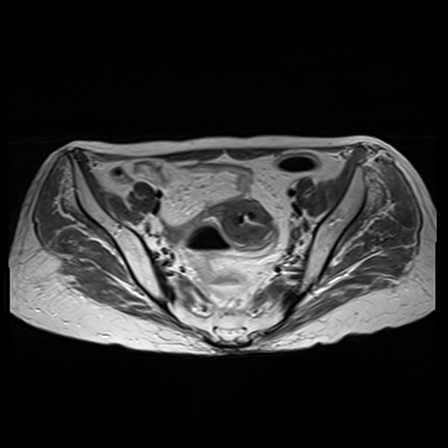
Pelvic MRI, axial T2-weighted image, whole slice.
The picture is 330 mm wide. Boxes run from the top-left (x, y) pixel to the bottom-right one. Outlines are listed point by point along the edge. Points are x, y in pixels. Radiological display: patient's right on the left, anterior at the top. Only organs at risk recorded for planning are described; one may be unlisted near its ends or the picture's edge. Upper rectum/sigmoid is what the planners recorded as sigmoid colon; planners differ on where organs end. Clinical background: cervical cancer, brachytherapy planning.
This image is taken about 6 cm above the center of the femoral heads. The upper rectum/sigmoid colon is seen across the midline.
[{"name": "upper rectum/sigmoid colon", "at": "outline 200,221 209,221 220,228 230,244 234,258 247,273 247,280 244,283 238,286 219,286 209,283 186,261 184,255 184,238"}]